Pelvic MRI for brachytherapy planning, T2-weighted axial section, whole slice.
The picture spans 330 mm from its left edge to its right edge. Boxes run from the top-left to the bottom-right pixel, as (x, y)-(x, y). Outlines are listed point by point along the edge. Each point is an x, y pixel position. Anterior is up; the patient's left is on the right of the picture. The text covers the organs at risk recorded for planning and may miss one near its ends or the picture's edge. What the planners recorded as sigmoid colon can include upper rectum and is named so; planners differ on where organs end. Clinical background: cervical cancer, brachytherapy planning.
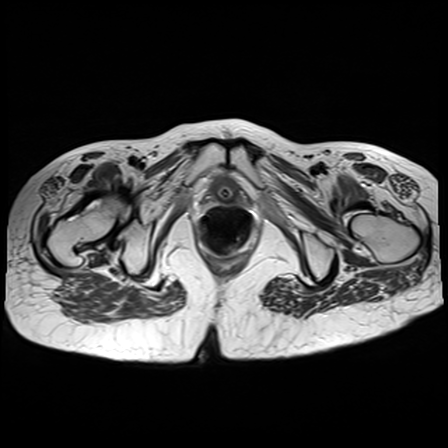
The slice passes about 2.5 cm caudal to the center of the femoral heads. The rectum is 3.0 x 1.5 cm in width and depth here.
[{"name": "rectum", "at": "outline (242, 252) (245, 252) (248, 256) (237, 268) (230, 272) (216, 270) (209, 263) (209, 259) (212, 256) (221, 258) (223, 256) (237, 255)"}]